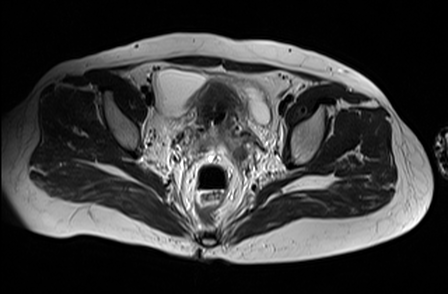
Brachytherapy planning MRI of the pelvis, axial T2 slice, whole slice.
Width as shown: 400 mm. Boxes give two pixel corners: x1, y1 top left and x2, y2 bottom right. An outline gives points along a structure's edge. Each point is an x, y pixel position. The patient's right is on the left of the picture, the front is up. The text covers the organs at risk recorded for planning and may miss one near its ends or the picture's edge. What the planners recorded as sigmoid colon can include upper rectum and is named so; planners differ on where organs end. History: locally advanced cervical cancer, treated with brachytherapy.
The slice passes about 3 cm cranial to the center of the femoral heads. Organs at risk on this image: the urinary bladder and the upper rectum/sigmoid. The upper rectum/sigmoid lies across the midline.
Positions:
- Urinary bladder: outline 163,69 223,73 249,79 269,102 270,116 265,123 256,122 248,114 247,95 242,87 224,77 210,77 178,114 164,114 157,107 157,74
- Upper rectum/sigmoid: box x1=183 y1=148 x2=243 y2=224